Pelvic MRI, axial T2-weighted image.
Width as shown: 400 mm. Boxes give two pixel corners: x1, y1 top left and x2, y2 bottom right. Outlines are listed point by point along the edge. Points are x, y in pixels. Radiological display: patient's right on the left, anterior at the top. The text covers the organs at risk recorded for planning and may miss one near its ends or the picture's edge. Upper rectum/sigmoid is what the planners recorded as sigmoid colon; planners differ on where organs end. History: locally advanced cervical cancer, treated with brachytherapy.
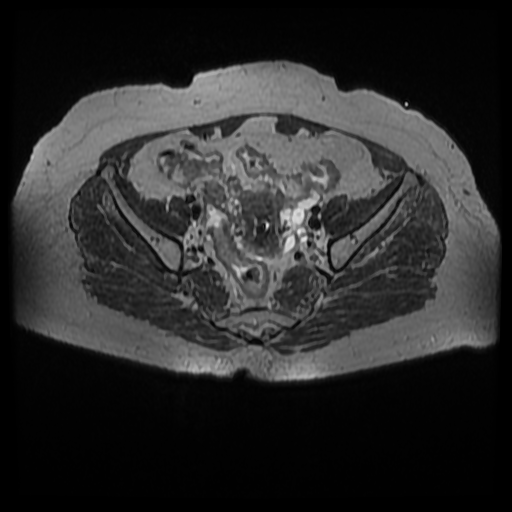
The slice passes about 5 cm cranial to the center of the femoral heads.
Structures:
- Upper rectum/sigmoid: outline 208,200 227,213 235,243 250,258 268,266 268,283 260,296 245,293 217,256 205,221 205,203